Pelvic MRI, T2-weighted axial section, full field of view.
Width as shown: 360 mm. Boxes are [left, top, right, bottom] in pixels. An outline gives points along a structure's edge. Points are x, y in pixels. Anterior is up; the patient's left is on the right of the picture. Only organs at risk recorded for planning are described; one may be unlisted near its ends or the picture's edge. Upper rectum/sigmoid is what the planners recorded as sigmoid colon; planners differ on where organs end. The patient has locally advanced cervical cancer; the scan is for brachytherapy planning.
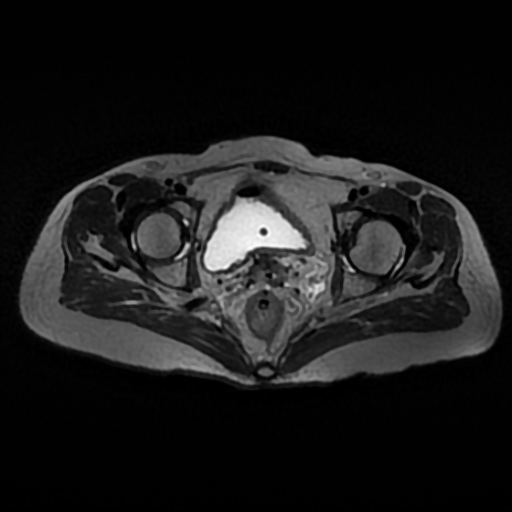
This image is taken about 1 cm cranial to the center of the femoral heads. This slice includes the bladder, the rectum and both femoral heads. The bladder and the rectum lie 21 mm apart at their closest.
[{"name": "bladder", "at": "box [201, 178, 314, 273]"}, {"name": "rectum", "at": "box [243, 289, 286, 340]"}, {"name": "right femoral head", "at": "box [138, 213, 180, 257]"}, {"name": "left femoral head", "at": "box [349, 220, 400, 274]"}]